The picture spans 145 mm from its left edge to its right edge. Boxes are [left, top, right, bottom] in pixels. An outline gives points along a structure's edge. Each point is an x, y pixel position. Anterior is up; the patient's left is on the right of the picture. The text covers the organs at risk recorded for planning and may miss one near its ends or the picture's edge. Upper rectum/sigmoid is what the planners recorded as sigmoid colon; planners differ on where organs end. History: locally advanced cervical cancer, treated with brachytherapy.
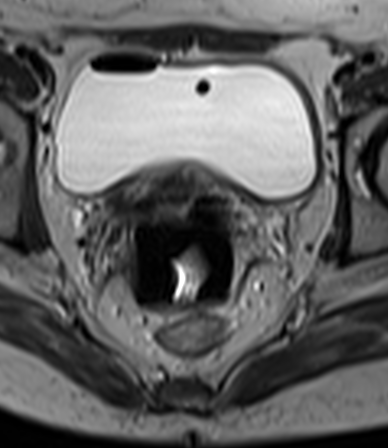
Brachytherapy planning MRI of the pelvis, axial T2 slice, magnified view.
Organs at risk on this image: the urinary bladder and the rectum. The urinary bladder measures 99 x 55 mm (width x depth). The rectum is 24 x 16 mm in width and depth here. A gap of 47 mm separates the urinary bladder from the rectum on this image.
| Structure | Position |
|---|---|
| urinary bladder | outline 102,53 148,53 170,63 255,56 297,76 317,112 314,180 291,196 255,196 196,161 151,161 138,174 122,174 99,190 66,190 56,174 63,96 76,73 |
| rectum | outline 196,314 216,317 222,323 222,336 206,353 174,353 167,349 161,343 161,330 167,323 180,323 |